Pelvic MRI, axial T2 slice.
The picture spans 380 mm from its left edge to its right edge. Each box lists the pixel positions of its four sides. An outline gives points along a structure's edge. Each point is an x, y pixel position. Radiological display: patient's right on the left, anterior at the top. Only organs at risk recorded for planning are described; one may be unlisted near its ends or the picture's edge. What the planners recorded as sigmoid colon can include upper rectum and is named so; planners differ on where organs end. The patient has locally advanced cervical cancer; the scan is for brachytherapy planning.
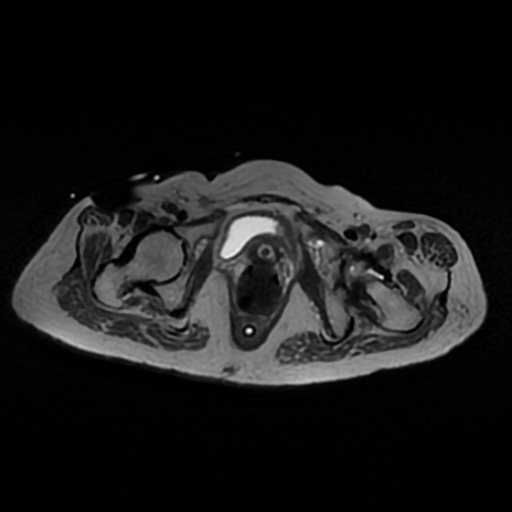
This image is taken about 2 cm below the center of the femoral heads. Organs at risk on this image: the urinary bladder and the rectum. The urinary bladder is 50 x 36 mm in width and depth on this image.
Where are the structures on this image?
The urinary bladder is seen at outline (243, 212) (269, 212) (278, 215) (285, 219) (286, 229) (276, 236) (254, 238) (232, 257) (223, 259) (219, 255) (219, 249) (226, 225) (232, 217).
The rectum lies at outline (244, 317) (261, 321) (264, 324) (264, 332) (262, 336) (257, 341) (250, 344) (242, 343) (235, 329) (235, 324) (238, 319).